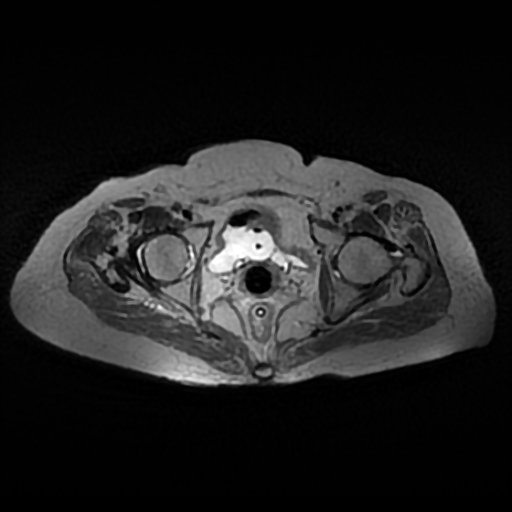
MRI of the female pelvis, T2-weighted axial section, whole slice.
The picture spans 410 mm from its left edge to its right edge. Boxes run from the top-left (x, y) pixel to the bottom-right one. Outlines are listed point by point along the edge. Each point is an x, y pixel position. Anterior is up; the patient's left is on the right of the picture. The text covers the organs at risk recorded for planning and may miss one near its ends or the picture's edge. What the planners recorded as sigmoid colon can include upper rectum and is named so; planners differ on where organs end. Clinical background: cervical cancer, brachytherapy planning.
The slice passes near the widest part of the femoral heads. Organs at risk on this image: the urinary bladder, the rectum and both femoral heads. The urinary bladder and the rectum lie 27 mm apart at their closest. In this plane the right femoral head is 40 mm across and the left 43 mm.
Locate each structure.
The urinary bladder lies at box (206, 205) to (315, 273).
Rectum: box (248, 302) to (274, 341).
The right femoral head lies at box (144, 233) to (189, 280).
The left femoral head is seen at box (337, 236) to (389, 281).